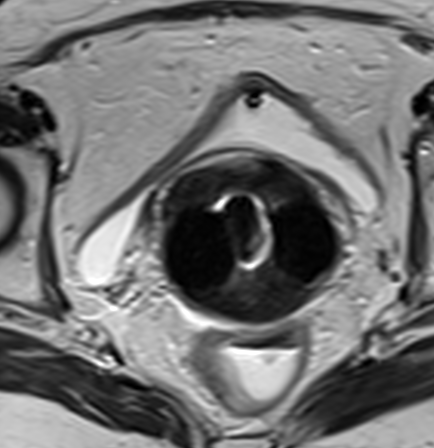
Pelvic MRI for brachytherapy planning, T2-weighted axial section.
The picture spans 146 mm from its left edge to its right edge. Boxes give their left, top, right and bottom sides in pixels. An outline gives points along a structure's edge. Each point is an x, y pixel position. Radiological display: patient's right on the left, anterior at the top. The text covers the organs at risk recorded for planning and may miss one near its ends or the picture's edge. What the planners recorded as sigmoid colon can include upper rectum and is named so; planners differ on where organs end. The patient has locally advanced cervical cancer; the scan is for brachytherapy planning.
Organs at risk on this image: the urinary bladder and the rectum. The urinary bladder measures 104 x 71 mm (width x depth). The urinary bladder and the rectum lie 34 mm apart at their closest.
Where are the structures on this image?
Urinary bladder: outline (244, 75) (268, 78) (296, 96) (376, 173) (373, 216) (357, 222) (345, 195) (324, 173) (284, 152) (219, 148) (198, 155) (167, 182) (102, 284) (81, 284) (72, 271) (75, 241) (204, 115) (219, 90).
The rectum is seen at box left=187, top=319, right=309, bottom=414.